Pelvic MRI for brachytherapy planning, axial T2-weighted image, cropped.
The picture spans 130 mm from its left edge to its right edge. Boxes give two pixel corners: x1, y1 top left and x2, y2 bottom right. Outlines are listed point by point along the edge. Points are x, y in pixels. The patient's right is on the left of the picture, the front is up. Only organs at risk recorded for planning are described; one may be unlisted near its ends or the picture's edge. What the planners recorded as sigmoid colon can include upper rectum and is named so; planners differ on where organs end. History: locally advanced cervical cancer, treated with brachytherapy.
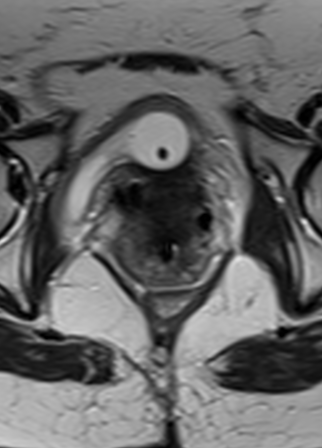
This slice includes the urinary bladder and the rectum. The urinary bladder measures 5.7 x 5.3 cm (width x depth).
[{"name": "urinary bladder", "at": "outline 146,96 177,98 198,117 196,154 175,169 156,169 130,159 119,161 93,193 80,219 75,225 64,225 59,219 59,193 80,146 127,104"}, {"name": "rectum", "at": "outline 190,288 196,288 201,296 177,317 161,317 146,304 146,298 151,293 175,293"}]